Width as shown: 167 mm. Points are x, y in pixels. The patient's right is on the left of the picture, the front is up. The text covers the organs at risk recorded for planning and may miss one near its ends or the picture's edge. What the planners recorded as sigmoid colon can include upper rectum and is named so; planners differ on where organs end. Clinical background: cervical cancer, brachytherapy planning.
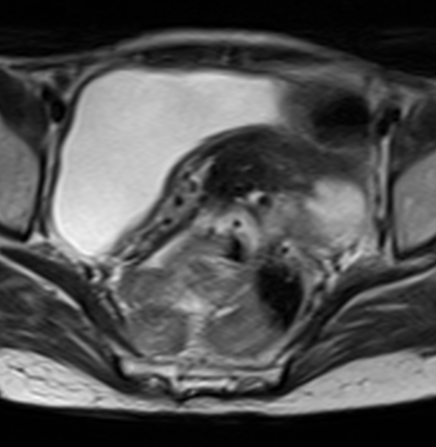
Brachytherapy planning MRI of the pelvis, axial T2-weighted image.
Organs at risk on this image: the urinary bladder and the rectum. This slice cuts the urinary bladder in two places.
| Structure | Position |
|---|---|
| urinary bladder (part 1) | (129, 127) |
| urinary bladder (part 2) | (334, 205) |
| rectum | (235, 296) |